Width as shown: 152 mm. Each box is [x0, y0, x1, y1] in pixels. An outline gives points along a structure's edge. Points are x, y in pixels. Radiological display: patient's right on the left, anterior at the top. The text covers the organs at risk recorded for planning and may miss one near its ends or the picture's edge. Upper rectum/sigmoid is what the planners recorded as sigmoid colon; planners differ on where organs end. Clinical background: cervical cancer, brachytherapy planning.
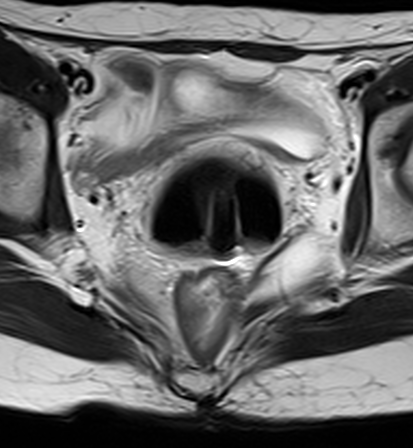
MRI of the female pelvis, T2-weighted axial section, close-up.
Organs at risk on this slice: the urinary bladder and the rectum. The urinary bladder is 58 x 23 mm in width and depth on this image. The rectum is 25 x 36 mm in width and depth here.
The urinary bladder is seen at outline 182,68 202,68 223,83 290,100 318,115 325,126 314,128 277,117 210,117 182,109 169,96 169,78.
The rectum lies at outline 212,266 227,266 240,279 240,299 225,342 202,361 180,323 176,288 184,273 197,275.